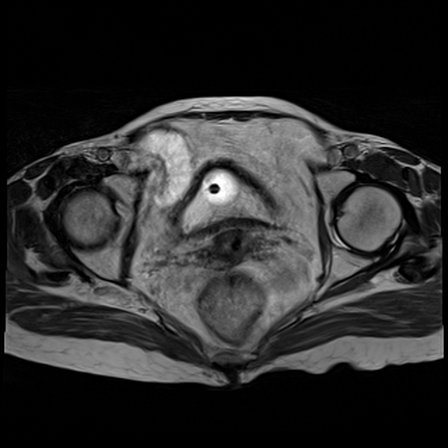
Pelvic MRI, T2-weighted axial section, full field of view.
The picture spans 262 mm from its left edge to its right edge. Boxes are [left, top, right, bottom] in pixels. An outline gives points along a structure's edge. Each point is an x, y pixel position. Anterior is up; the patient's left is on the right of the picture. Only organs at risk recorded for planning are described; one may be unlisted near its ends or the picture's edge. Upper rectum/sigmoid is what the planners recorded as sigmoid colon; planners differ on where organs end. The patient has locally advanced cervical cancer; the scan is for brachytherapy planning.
This image is taken about 0.5 cm cranial to the center of the femoral heads. The bladder is 6.3 x 4.5 cm in width and depth on this image. The rectum measures 3.9 x 4.4 cm (width x depth). The bladder and the rectum lie 25 mm apart at their closest.
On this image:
- Bladder: outline 220,158 240,164 275,200 275,221 210,227 195,234 177,233 171,223 174,205 191,188 205,164
- Rectum: outline 233,269 249,275 263,294 261,317 237,343 220,339 198,308 203,286 216,275
- Right femoral head: outline 87,191 102,193 109,200 114,214 111,231 95,244 81,244 73,240 66,231 66,214 72,199 76,193
- Left femoral head: outline 364,186 388,189 398,202 396,227 389,240 374,251 352,247 339,230 345,203 354,191